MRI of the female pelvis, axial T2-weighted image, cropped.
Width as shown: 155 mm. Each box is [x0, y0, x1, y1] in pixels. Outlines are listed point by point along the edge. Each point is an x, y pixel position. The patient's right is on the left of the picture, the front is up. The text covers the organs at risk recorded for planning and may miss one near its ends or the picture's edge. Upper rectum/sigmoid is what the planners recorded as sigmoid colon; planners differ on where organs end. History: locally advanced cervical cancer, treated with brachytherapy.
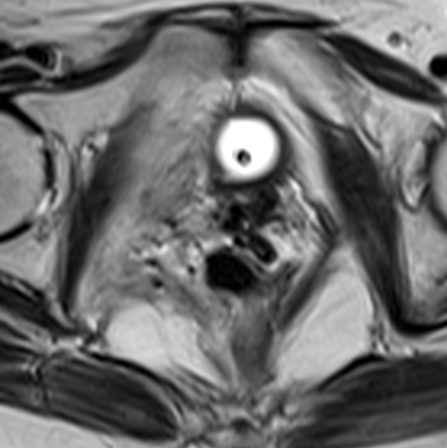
The bladder measures 28 x 33 mm (width x depth).
The bladder lies at box [206, 103, 285, 199].
The rectum occupies box [203, 248, 295, 379].